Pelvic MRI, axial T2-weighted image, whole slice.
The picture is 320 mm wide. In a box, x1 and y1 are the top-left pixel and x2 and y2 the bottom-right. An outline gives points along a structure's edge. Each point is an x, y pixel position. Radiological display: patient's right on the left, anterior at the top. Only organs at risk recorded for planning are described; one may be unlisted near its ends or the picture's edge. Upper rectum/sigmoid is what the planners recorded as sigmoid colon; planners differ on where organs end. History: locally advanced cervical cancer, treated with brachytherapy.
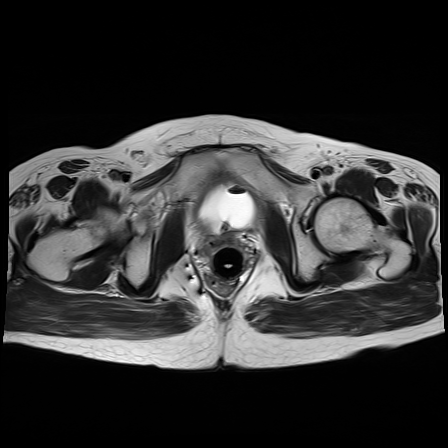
Level: about 2 cm caudal to the center of the femoral heads. This slice includes the urinary bladder and the rectum.
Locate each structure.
Urinary bladder: outline 225,171 237,173 256,192 261,200 261,211 256,224 246,231 232,230 212,235 199,227 195,208 207,182.
The rectum occupies outline 205,273 211,275 218,280 223,281 231,282 233,280 237,279 238,283 228,295 220,294 216,292 207,284 204,279.